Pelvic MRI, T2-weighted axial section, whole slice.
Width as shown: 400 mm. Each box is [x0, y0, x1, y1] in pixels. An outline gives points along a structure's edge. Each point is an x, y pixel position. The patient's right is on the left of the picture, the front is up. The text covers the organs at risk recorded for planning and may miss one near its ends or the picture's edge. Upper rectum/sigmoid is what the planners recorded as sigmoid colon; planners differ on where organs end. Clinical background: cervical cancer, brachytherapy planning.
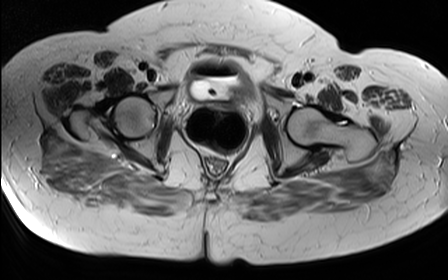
This image is taken about 1 cm caudal to the center of the femoral heads. The rectum is 21 x 18 mm in width and depth here. A gap of 50 mm separates the bladder from the rectum on this image.
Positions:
- Bladder: box [182, 56, 255, 101]
- Rectum: box [206, 157, 229, 175]
- Right femoral head: box [115, 97, 153, 138]